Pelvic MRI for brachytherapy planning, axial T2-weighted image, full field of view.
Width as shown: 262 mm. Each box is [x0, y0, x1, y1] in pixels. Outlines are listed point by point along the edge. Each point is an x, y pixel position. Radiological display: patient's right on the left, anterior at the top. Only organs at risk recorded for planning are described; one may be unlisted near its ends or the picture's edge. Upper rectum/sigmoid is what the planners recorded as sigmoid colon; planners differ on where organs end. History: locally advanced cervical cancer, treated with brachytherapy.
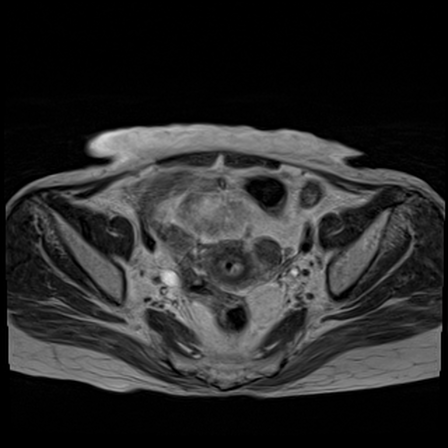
This image is taken about 4 cm above the center of the femoral heads. The urinary bladder is 23 x 17 mm in width and depth on this image. The upper rectum/sigmoid is seen across the midline.
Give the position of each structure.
The urinary bladder occupies outline 200,195 214,195 226,199 230,206 228,219 221,223 198,220 192,213 192,203.
The upper rectum/sigmoid is seen at outline 198,242 205,244 207,248 205,263 209,276 227,293 234,297 240,297 247,303 248,324 244,329 237,332 223,331 217,324 219,318 224,314 223,308 205,294 186,291 179,280 177,275 177,265 188,248.